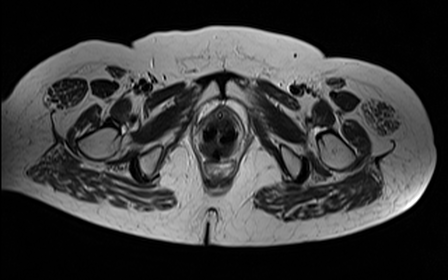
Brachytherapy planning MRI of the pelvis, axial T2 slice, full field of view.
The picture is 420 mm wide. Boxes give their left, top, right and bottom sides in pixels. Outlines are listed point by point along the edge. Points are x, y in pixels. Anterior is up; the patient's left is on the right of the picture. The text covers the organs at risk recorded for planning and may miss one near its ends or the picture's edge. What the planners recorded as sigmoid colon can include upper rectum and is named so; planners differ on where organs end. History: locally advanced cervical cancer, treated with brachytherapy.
This image is taken about 3.5 cm caudal to the center of the femoral heads. The rectum measures 29 x 17 mm (width x depth).
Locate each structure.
Rectum: outline (230, 161) (233, 161) (234, 165) (230, 172) (226, 177) (221, 178) (217, 178) (209, 171) (205, 165) (206, 163) (209, 163) (212, 165) (220, 165).